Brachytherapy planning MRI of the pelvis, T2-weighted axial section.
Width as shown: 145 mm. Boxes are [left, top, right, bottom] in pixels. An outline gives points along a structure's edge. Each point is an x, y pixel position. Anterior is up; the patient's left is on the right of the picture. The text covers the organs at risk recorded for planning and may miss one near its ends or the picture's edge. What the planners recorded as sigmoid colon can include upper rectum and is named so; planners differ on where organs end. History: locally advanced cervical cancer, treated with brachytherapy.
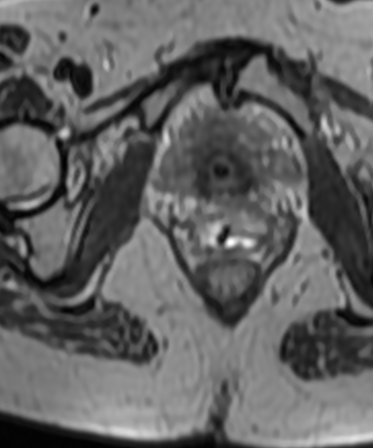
Organs at risk on this image: the rectum. The rectum measures 23 x 16 mm (width x depth).
[{"name": "rectum", "at": "box [200, 261, 258, 301]"}]